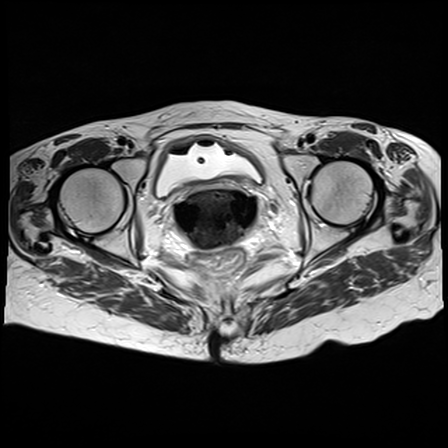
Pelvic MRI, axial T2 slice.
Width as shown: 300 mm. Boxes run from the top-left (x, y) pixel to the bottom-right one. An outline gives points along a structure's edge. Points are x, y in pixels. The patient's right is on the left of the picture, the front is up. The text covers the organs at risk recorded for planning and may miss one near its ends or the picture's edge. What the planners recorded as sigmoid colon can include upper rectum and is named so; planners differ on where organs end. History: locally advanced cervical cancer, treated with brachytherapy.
The slice passes near the center of the femoral heads. This slice includes the bladder, the rectum and both femoral heads. A gap of 41 mm separates the bladder from the rectum on this image. In this plane the right femoral head is 45 mm across and the left 44 mm.
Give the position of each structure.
The bladder is seen at outline 188,133 213,135 247,149 261,163 265,178 255,182 244,175 219,175 185,184 167,198 156,196 151,181 163,147 171,137.
The rectum occupies outline 223,248 240,248 245,252 245,259 231,280 224,287 216,289 186,263 186,258 195,252.
Right femoral head: outline 83,168 100,170 109,174 118,182 122,192 121,212 116,220 102,231 80,230 62,206 60,195 65,181.
Left femoral head: outline 331,161 346,161 359,165 368,175 373,185 373,195 367,206 349,223 329,223 317,212 311,202 315,175.